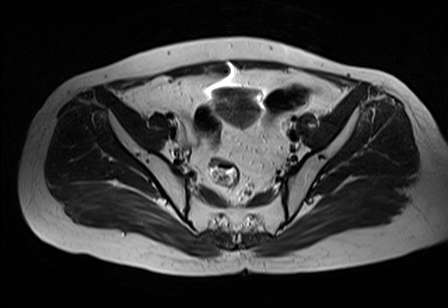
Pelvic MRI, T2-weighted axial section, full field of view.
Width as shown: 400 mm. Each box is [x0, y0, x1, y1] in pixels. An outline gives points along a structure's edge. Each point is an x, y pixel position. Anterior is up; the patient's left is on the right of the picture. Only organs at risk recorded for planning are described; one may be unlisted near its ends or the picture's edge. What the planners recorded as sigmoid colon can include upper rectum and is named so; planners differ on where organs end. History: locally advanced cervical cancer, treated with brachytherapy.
Level: about 5.5 cm cranial to the center of the femoral heads. Organs at risk on this image: the upper rectum/sigmoid colon.
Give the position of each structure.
Upper rectum/sigmoid colon: outline 199,104 207,104 220,123 220,140 217,144 220,154 233,161 240,170 240,177 231,188 221,188 207,172 207,151 195,132 195,111.